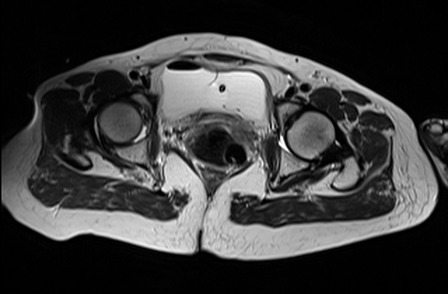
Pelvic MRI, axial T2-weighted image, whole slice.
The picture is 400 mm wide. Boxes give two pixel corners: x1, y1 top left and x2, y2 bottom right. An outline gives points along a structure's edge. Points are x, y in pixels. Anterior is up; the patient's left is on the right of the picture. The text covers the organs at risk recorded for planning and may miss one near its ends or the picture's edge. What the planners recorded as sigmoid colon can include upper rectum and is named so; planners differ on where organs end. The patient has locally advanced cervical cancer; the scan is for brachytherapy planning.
This image is taken near the center of the femoral heads. Organs at risk on this image: the bladder, the rectum and both femoral heads. A gap of 48 mm separates the bladder from the rectum on this image.
The bladder lies at box x1=161 y1=60 x2=268 y2=121.
The rectum occupies box x1=200 y1=167 x2=223 y2=187.
The right femoral head lies at box x1=101 y1=102 x2=139 y2=140.
The left femoral head occupies box x1=287 y1=111 x2=335 y2=157.